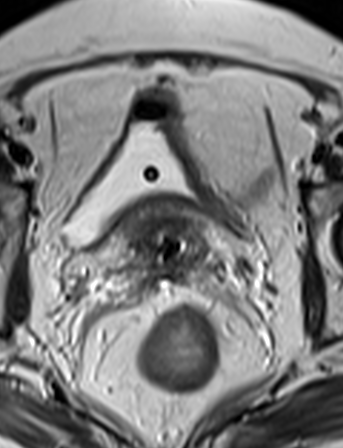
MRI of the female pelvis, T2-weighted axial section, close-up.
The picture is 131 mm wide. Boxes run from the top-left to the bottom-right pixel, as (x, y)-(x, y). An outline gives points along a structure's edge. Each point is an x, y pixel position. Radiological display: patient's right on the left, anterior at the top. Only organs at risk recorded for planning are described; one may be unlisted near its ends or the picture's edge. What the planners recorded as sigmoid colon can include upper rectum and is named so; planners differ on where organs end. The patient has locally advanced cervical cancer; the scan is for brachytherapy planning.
The bladder measures 7.2 x 6.7 cm (width x depth). The rectum is 2.8 x 3.4 cm in width and depth here. The bladder and the rectum lie 31 mm apart at their closest.
[{"name": "bladder", "at": "outline (161, 78) (178, 98) (181, 135) (196, 173) (230, 207) (244, 230) (233, 236) (193, 201) (161, 196) (127, 204) (95, 244) (84, 250) (64, 247) (58, 241) (61, 227) (78, 196) (118, 141) (121, 121) (133, 98)"}, {"name": "rectum", "at": "outline (181, 304) (198, 310) (213, 327) (213, 364) (193, 390) (161, 390) (141, 370) (141, 347)"}]